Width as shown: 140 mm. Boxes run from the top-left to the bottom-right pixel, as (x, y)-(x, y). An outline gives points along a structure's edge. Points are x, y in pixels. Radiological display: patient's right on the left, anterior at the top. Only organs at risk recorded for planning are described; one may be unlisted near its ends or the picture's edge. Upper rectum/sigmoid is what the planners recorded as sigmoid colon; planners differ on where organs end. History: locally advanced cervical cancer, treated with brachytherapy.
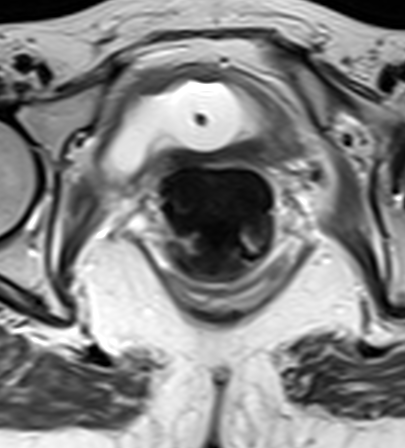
Pelvic MRI, axial T2 slice, cropped.
A gap of 32 mm separates the bladder from the rectum on this image.
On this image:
- Bladder: box (101, 63)-(297, 181)
- Rectum: outline (281, 255) (290, 261) (290, 267) (275, 290) (231, 317) (201, 317) (168, 287) (168, 281) (177, 275) (198, 293) (237, 293) (264, 275)